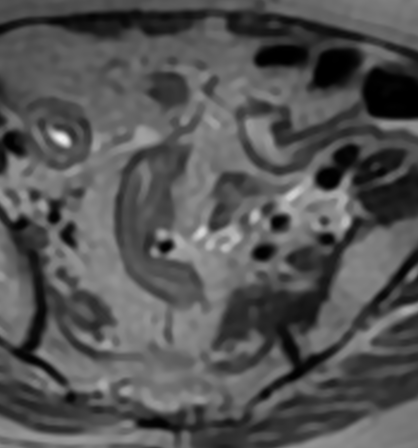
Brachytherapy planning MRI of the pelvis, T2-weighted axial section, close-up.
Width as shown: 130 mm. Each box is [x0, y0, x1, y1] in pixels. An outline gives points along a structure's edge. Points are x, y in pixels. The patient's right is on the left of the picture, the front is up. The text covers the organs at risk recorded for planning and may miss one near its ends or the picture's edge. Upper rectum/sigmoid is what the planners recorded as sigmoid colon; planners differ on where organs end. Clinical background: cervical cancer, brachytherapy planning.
Organs at risk on this image: the upper rectum/sigmoid.
The upper rectum/sigmoid is seen at outline 180,142 189,144 192,151 173,187 173,211 149,247 197,271 199,297 192,304 173,304 146,292 130,273 118,235 120,187 132,156 158,144 173,146.